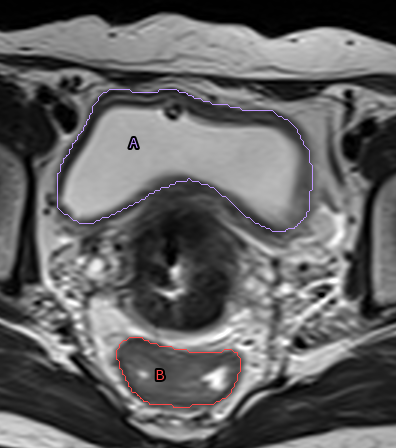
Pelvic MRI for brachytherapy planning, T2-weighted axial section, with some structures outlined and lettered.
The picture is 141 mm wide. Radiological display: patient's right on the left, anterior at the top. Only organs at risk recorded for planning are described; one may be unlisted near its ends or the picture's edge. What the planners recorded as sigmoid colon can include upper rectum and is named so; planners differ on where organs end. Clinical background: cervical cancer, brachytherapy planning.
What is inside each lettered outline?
A: bladder
B: rectum
The bladder is 91 x 51 mm in width and depth on this image.